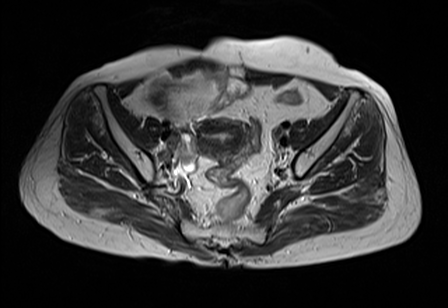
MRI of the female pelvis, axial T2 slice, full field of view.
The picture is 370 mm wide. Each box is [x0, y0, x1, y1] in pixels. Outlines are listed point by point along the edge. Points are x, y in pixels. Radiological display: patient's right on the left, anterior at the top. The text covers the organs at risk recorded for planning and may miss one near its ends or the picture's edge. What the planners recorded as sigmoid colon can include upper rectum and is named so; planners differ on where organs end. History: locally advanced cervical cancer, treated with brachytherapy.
This image is taken about 5 cm cranial to the center of the femoral heads. The upper rectum/sigmoid is seen across the midline.
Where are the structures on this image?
Upper rectum/sigmoid: outline 255,118 259,121 261,128 261,149 224,175 241,178 251,189 251,196 235,216 223,219 217,213 217,205 223,198 233,195 235,189 217,186 207,178 206,172 216,165 226,165 252,142 252,121.